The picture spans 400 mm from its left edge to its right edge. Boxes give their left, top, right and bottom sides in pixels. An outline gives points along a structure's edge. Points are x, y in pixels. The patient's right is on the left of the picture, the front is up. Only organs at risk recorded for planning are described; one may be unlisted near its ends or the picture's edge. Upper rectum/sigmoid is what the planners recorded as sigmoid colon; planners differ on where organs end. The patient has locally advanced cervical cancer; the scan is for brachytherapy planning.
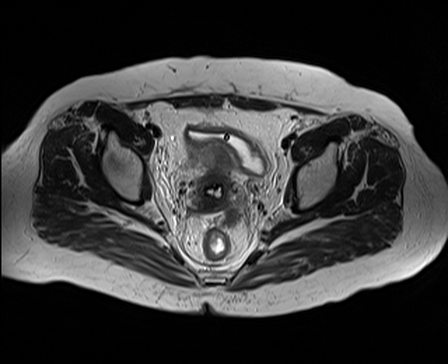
MRI of the female pelvis, axial T2 slice, whole slice.
Level: about 3 cm cranial to the center of the femoral heads. Organs at risk on this slice: the bladder and the rectum. The bladder is 7.4 x 4.4 cm in width and depth on this image. The rectum measures 2.2 x 2.9 cm (width x depth).
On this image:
- Bladder: outline (188, 125) (230, 128) (240, 130) (262, 150) (266, 161) (266, 168) (262, 172) (256, 172) (245, 168) (241, 164) (234, 149) (224, 139) (212, 139) (205, 143) (191, 143) (185, 137) (185, 128)
- Rectum: outline (210, 228) (221, 230) (228, 237) (228, 249) (219, 259) (210, 259) (205, 254) (205, 237)